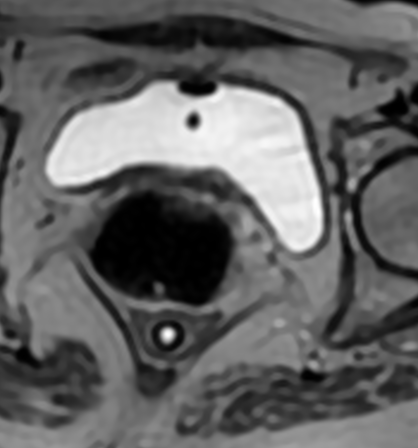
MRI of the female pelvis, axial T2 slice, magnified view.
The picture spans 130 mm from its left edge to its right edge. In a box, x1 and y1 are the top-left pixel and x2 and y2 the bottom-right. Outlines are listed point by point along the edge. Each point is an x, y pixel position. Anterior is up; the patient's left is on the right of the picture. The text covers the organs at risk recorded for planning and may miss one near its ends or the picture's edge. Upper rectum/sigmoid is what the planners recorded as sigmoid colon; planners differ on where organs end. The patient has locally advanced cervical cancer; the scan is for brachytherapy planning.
Organs at risk on this slice: the urinary bladder and the rectum. The rectum is 27 x 15 mm in width and depth here.
Positions:
- Urinary bladder: box x1=43 y1=69 x2=329 y2=255
- Rectum: box x1=131 y1=311 x2=219 y2=357